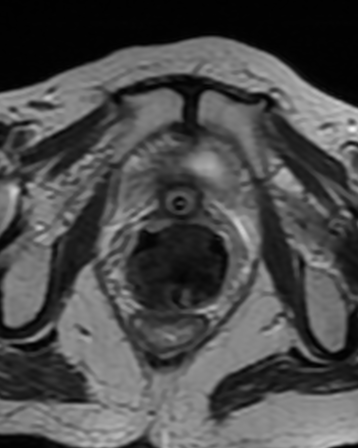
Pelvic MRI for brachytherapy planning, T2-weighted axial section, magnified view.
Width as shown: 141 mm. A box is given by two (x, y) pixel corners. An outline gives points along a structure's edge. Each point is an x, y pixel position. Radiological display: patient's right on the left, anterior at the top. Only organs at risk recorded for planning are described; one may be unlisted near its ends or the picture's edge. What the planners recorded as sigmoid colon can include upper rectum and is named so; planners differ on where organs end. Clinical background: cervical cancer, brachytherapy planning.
The urinary bladder is 31 x 17 mm in width and depth on this image. The rectum measures 32 x 14 mm (width x depth).
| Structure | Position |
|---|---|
| urinary bladder | box (158, 148)-(235, 190) |
| rectum | box (126, 314)-(208, 349) |